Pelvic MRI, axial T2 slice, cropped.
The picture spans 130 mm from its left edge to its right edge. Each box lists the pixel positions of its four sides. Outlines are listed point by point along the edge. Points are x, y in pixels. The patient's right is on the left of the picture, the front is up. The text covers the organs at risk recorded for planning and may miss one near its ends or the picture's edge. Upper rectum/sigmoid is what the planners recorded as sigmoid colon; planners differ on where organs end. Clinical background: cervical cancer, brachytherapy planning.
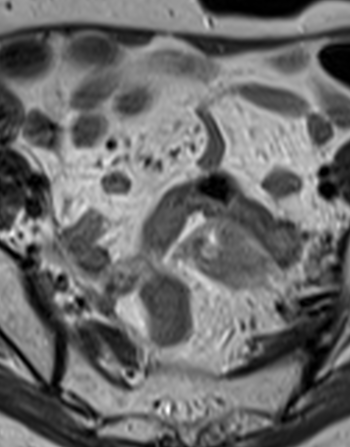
Organs at risk on this slice: the upper rectum/sigmoid colon. The upper rectum/sigmoid colon is seen across the midline.
[{"name": "upper rectum/sigmoid colon", "at": "outline (201, 171) (226, 171) (257, 201) (290, 215) (304, 229) (304, 249) (293, 260) (279, 260) (246, 224) (207, 207) (193, 210) (168, 240) (168, 274) (187, 288) (190, 329) (179, 341) (160, 341) (148, 327) (146, 307) (146, 218) (174, 185)"}]